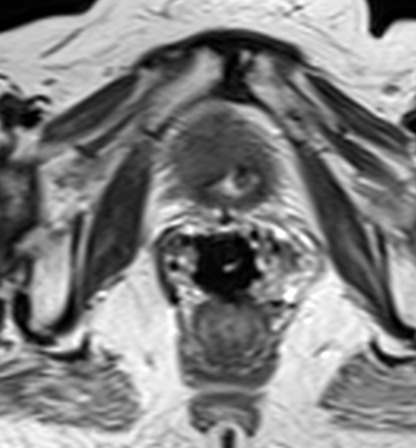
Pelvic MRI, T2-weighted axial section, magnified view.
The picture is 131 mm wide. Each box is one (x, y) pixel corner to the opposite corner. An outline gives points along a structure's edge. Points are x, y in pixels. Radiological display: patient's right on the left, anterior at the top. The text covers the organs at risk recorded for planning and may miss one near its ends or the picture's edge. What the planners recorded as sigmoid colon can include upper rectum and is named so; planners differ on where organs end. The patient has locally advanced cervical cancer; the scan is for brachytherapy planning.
This slice includes the urinary bladder and the rectum. The rectum measures 1.9 x 1.8 cm (width x depth).
The urinary bladder is seen at box (171, 114) to (271, 211).
Rectum: box (196, 307) to (255, 363).